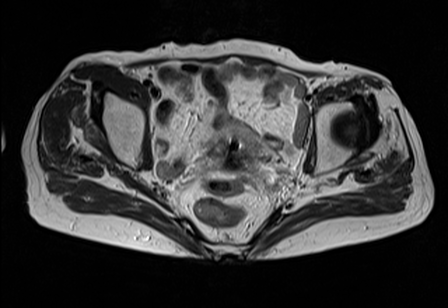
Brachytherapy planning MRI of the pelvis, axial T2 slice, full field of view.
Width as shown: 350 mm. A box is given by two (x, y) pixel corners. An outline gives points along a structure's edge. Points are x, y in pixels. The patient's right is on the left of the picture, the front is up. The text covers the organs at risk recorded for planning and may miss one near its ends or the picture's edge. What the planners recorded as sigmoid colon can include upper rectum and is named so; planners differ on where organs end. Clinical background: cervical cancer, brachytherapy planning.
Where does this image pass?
Level: about 2 cm above the center of the femoral heads.
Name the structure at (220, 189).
Upper rectum/sigmoid.
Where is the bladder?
Box (206, 99)-(213, 107).
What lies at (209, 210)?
Rectum.
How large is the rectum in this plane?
The rectum measures 42 x 26 mm (width x depth).
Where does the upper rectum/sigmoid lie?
The upper rectum/sigmoid is seen across the midline.